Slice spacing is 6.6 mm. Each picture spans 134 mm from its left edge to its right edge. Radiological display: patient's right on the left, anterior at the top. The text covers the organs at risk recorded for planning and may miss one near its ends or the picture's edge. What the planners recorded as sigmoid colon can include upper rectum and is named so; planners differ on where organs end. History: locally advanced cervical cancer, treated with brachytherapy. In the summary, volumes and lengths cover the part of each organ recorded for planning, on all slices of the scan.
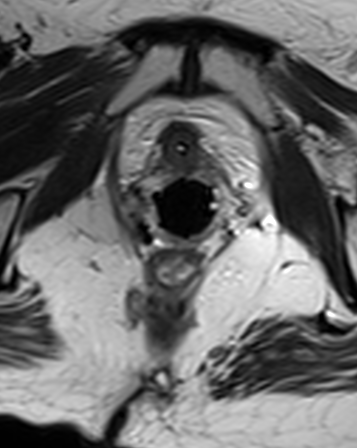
Pelvic MRI for brachytherapy planning: 13 axial T2 slices, inferior to superior.
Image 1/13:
This slice includes the rectum. The rectum measures 1.9 x 1.5 cm (width x depth).
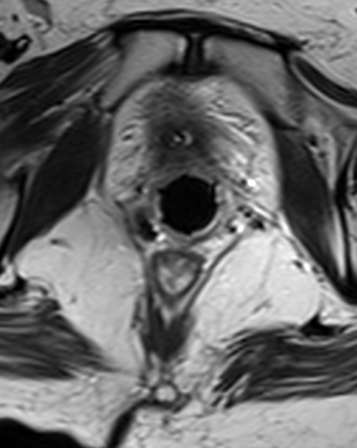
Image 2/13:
Organs at risk on this slice: the rectum.
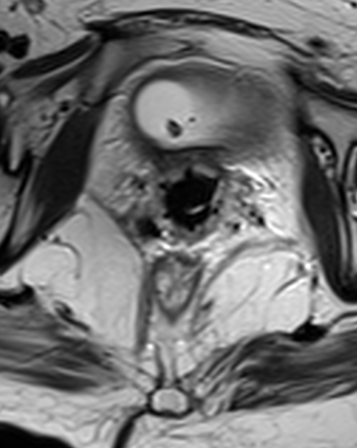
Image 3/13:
Organs at risk on this slice: the urinary bladder and the rectum. The rectum is 1.7 x 2.3 cm in width and depth here.
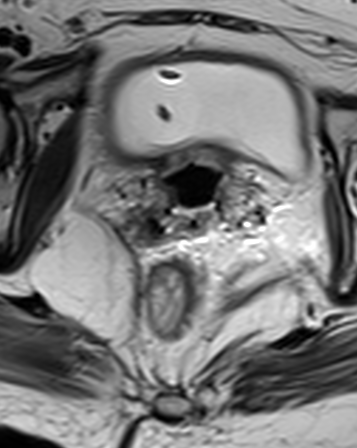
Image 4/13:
Organs at risk on this slice: the urinary bladder and the rectum. The urinary bladder is 7.8 x 4.9 cm in width and depth on this image. The rectum is 1.7 x 2.9 cm in width and depth here. The urinary bladder and the rectum lie 39 mm apart at their closest.
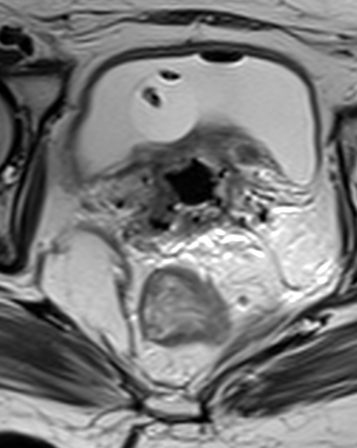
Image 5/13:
Organs at risk on this slice: the urinary bladder and the rectum. The rectum measures 3.4 x 3.1 cm (width x depth).
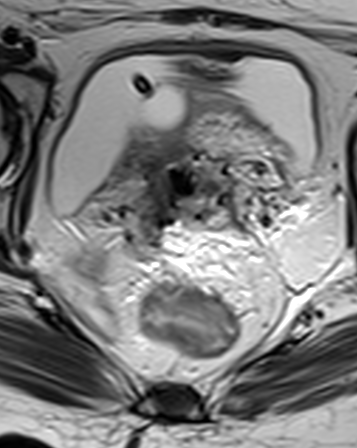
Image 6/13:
This slice includes the urinary bladder and the rectum.
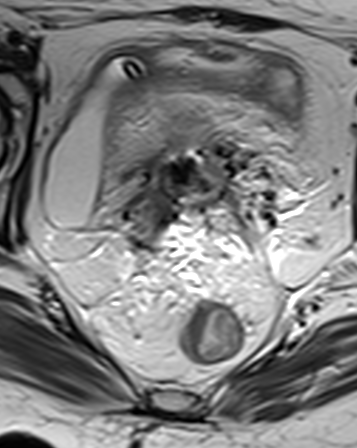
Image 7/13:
Organs at risk on this image: the urinary bladder and the rectum. The urinary bladder is 10.2 x 7.2 cm in width and depth on this image. The urinary bladder and the rectum lie 51 mm apart at their closest.
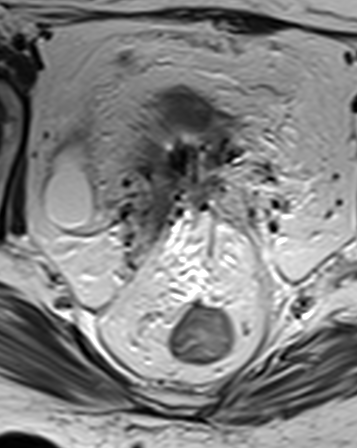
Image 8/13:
Organs at risk on this image: the urinary bladder and the rectum. The urinary bladder is 3.2 x 6.7 cm in width and depth on this image. The rectum measures 2.2 x 2.3 cm (width x depth). The urinary bladder and the rectum lie 52 mm apart at their closest.
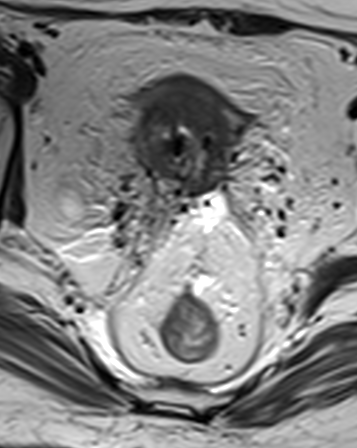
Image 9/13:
Organs at risk on this image: the urinary bladder and the rectum. The urinary bladder measures 1.2 x 1.4 cm (width x depth). The rectum is 2.2 x 2.7 cm in width and depth here.
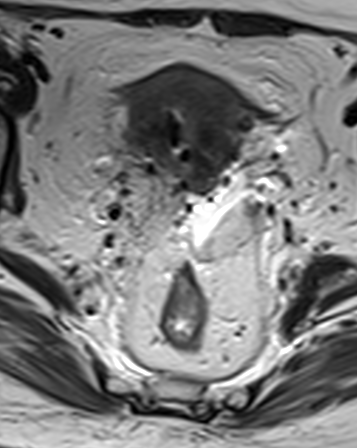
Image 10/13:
This slice includes the rectum. The rectum measures 1.6 x 3.2 cm (width x depth).
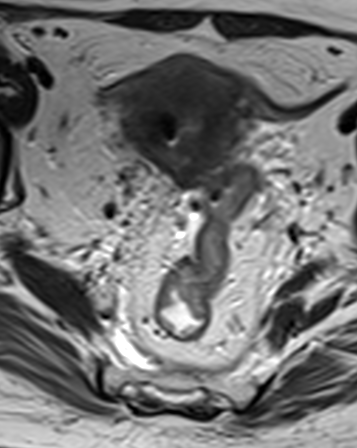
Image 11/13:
This slice includes the upper rectum/sigmoid colon. The upper rectum/sigmoid colon is seen across the midline.
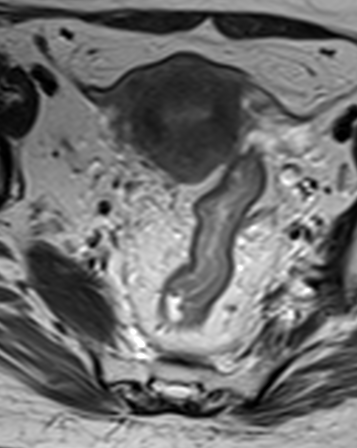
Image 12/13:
Organs at risk on this image: the upper rectum/sigmoid colon. The upper rectum/sigmoid colon is seen across the midline.
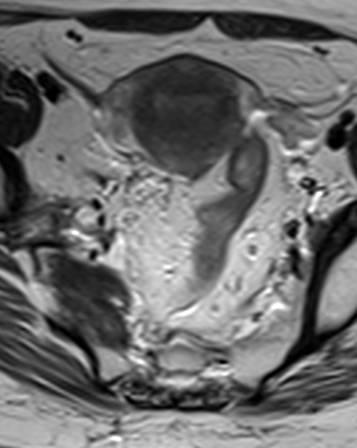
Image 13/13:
Organs at risk on this slice: the upper rectum/sigmoid colon. The upper rectum/sigmoid colon lies to the patient's left of the midline.
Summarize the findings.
Urinary bladder, as recorded: about 98 mL, 4.6 cm tall. Rectum, recorded part: about 29 mL over 6.6 cm. The recorded part of the upper rectum/sigmoid colon is 2.0 cm tall, about 19 mL. The rectum is deepest on image 10 (32 mm front to back).